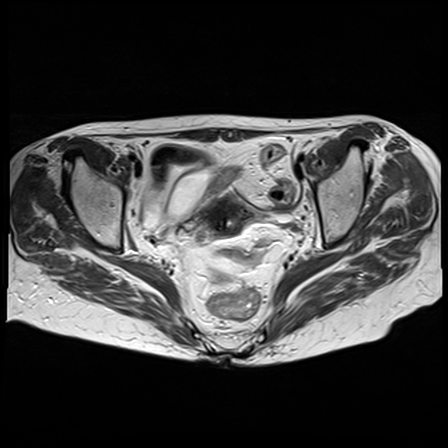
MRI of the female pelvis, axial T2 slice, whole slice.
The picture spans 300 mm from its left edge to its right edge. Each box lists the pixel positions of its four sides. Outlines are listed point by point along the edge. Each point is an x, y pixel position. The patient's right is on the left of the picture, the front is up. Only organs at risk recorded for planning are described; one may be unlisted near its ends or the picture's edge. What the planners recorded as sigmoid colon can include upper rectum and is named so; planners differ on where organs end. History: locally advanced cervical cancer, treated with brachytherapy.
This image is taken about 3.5 cm cranial to the center of the femoral heads. The rectum is 38 x 23 mm in width and depth here.
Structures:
- Rectum: outline (244, 286) (255, 289) (259, 296) (258, 307) (247, 319) (219, 317) (205, 307) (206, 301) (214, 291) (227, 293)